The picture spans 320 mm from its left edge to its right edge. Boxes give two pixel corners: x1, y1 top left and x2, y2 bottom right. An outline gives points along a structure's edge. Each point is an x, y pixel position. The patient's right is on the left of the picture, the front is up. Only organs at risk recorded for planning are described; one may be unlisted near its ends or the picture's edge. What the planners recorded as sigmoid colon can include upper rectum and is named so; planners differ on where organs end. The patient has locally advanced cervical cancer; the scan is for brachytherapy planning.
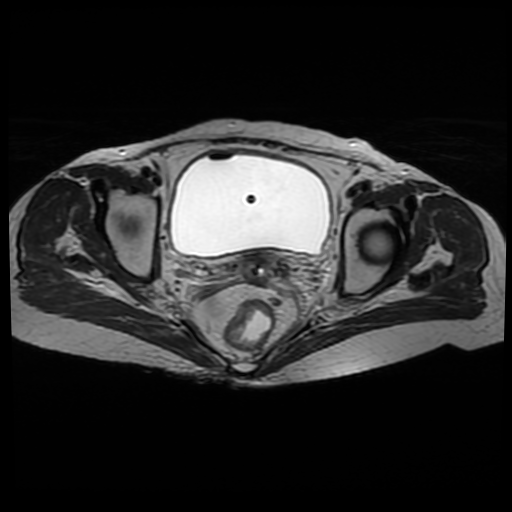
Pelvic MRI for brachytherapy planning, T2-weighted axial section.
Level: about 1.5 cm cranial to the center of the femoral heads. The urinary bladder is 10.2 x 6.9 cm in width and depth on this image.
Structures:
- Urinary bladder: outline 214,149 242,149 281,156 318,173 332,201 331,226 321,250 315,254 298,254 276,247 259,247 208,258 179,255 172,245 169,224 175,186 193,158
- Rectum: outline 249,297 266,302 274,313 274,323 267,342 257,350 239,349 223,340 224,325 233,319 240,303
- Left femoral head: outline 371,228 384,229 390,234 392,239 391,254 388,259 382,263 369,261 366,259 362,251 363,235